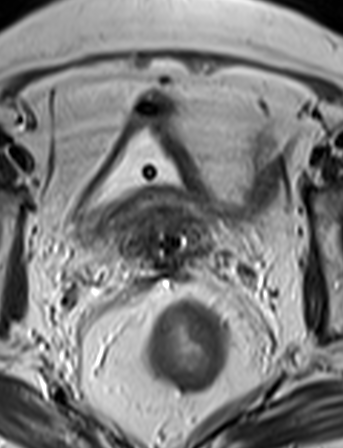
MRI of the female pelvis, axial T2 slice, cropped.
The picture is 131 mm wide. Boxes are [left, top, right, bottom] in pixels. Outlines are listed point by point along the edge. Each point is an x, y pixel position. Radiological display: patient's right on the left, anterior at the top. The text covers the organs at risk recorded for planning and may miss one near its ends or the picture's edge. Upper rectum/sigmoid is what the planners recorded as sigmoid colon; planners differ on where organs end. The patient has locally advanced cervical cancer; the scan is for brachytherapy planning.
The rectum is 2.6 x 3.4 cm in width and depth here. A gap of 39 mm separates the urinary bladder from the rectum on this image.
The urinary bladder is seen at outline 150,87 173,101 167,124 193,164 204,196 193,201 164,187 135,190 110,210 87,241 78,241 70,233 70,216 121,138 135,101.
The rectum is seen at outline 176,304 204,307 218,322 218,359 198,390 176,387 153,359 156,324.